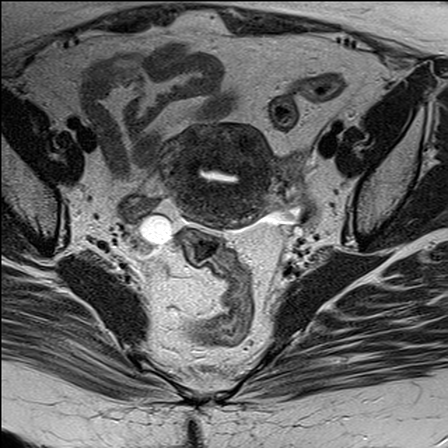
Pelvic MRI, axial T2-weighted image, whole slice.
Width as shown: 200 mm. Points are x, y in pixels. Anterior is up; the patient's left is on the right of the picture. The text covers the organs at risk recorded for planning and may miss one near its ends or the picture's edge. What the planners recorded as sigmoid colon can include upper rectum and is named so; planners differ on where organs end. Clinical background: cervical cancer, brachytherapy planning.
This image is taken about 3.5 cm cranial to the center of the femoral heads. The upper rectum/sigmoid colon lies across the midline.
[{"name": "upper rectum/sigmoid colon", "at": "(199, 249)"}]